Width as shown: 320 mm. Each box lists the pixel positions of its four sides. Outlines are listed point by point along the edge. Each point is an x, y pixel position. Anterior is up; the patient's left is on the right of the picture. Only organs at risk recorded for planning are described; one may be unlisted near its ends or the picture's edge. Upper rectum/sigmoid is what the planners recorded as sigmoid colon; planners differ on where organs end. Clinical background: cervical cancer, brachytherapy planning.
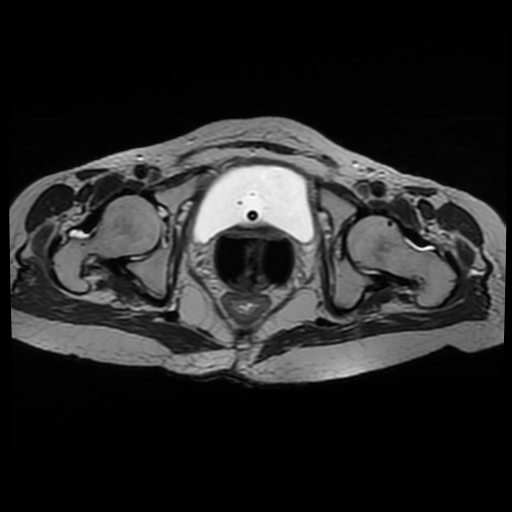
Pelvic MRI, axial T2-weighted image.
The slice passes about 1 cm caudal to the center of the femoral heads. The rectum measures 31 x 21 mm (width x depth).
The bladder occupies outline (249, 160) (281, 162) (303, 174) (314, 214) (314, 237) (309, 244) (296, 242) (272, 224) (232, 226) (202, 245) (191, 242) (195, 207) (207, 184) (225, 168).
The rectum lies at outline (232, 291) (264, 296) (268, 300) (268, 305) (255, 320) (249, 323) (237, 322) (229, 315) (220, 302) (224, 294) (229, 294).